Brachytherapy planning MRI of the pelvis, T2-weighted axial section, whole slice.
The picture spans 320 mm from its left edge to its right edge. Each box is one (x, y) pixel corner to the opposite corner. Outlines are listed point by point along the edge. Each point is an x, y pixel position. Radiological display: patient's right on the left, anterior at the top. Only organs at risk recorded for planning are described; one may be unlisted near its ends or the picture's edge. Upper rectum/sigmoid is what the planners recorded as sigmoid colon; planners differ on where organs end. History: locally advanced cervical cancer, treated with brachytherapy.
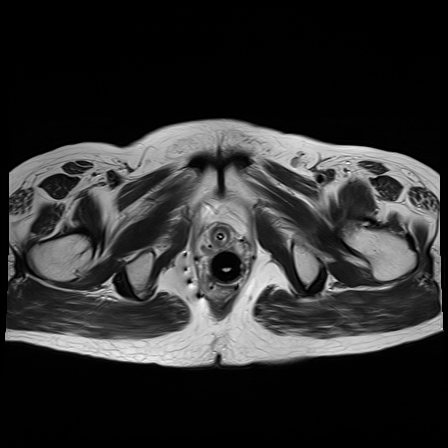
The slice passes about 3.5 cm below the center of the femoral heads. This slice includes the urinary bladder and the rectum. The rectum is 2.6 x 1.6 cm in width and depth here.
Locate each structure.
The urinary bladder lies at box (200, 197) to (249, 231).
The rectum is seen at outline 203,276 205,276 214,284 222,286 236,286 237,289 225,298 218,298 210,292 203,284.